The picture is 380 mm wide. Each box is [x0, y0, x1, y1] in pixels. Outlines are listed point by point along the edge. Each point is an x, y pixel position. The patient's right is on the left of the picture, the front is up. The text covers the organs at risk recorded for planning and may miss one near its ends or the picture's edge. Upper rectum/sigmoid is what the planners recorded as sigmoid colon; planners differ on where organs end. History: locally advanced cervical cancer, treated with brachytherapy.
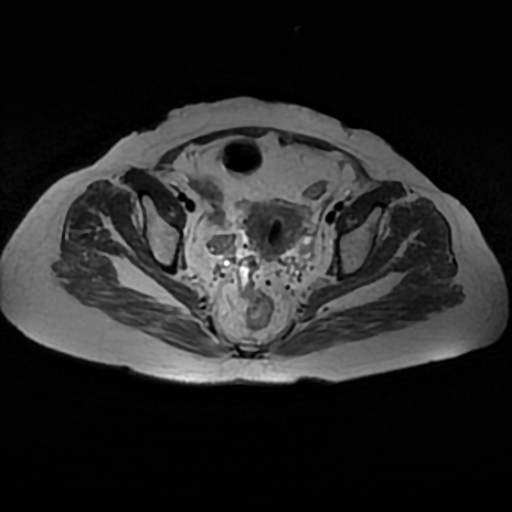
Pelvic MRI, axial T2-weighted image.
The slice passes about 3 cm cranial to the center of the femoral heads. The upper rectum/sigmoid colon lies across the midline.
Upper rectum/sigmoid colon: outline 218,232 233,235 235,255 240,260 246,256 251,256 257,263 256,268 252,271 253,281 273,304 271,319 260,330 252,330 247,326 248,309 253,303 238,291 236,286 238,273 229,264 210,254 206,247 209,237.